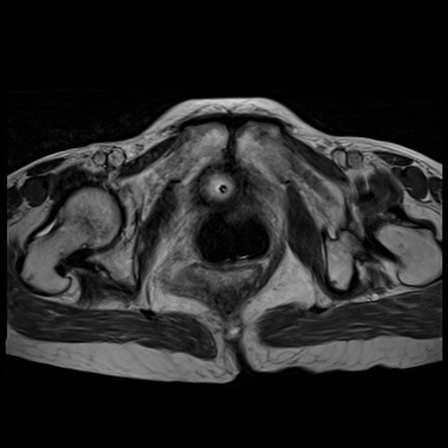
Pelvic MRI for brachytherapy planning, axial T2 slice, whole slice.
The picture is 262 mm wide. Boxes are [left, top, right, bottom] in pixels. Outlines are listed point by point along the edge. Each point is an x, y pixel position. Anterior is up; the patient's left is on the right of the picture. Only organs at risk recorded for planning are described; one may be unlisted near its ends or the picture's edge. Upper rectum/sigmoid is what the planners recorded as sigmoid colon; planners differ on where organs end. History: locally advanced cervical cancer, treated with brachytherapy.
Level: about 1.5 cm caudal to the center of the femoral heads. The urinary bladder measures 26 x 24 mm (width x depth).
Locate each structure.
The urinary bladder lies at outline 212,164 238,168 240,181 235,188 221,199 213,203 203,203 196,198 196,181 199,175.